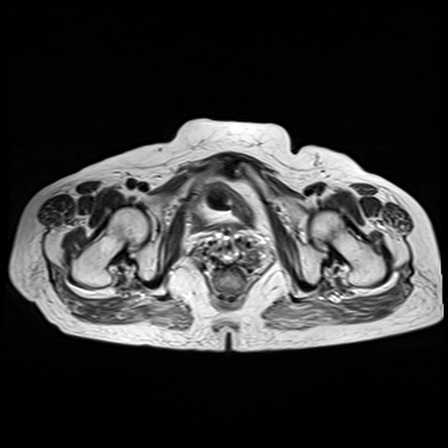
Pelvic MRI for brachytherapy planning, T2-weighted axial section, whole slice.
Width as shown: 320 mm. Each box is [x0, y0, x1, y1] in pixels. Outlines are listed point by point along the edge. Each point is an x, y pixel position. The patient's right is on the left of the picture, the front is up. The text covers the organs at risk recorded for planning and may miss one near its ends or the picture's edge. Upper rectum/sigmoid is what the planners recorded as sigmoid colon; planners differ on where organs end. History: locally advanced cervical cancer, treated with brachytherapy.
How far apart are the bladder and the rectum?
The bladder and the rectum lie 29 mm apart at their closest.
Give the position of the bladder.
Box [188, 182, 252, 234].
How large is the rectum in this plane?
The rectum is 2.4 x 1.8 cm in width and depth here.
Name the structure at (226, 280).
Rectum.
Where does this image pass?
The slice passes about 1.5 cm below the center of the femoral heads.